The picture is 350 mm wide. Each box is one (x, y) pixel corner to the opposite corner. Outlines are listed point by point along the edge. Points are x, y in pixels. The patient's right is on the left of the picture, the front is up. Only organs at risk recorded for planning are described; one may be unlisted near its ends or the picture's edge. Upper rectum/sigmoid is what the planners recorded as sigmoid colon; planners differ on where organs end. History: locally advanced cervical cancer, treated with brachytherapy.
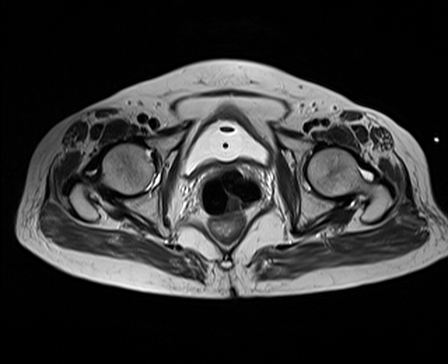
Brachytherapy planning MRI of the pelvis, axial T2 slice, whole slice.
The slice passes near the widest part of the femoral heads. Organs at risk on this slice: the bladder and the rectum. The rectum is 27 x 24 mm in width and depth here. The bladder and the rectum lie 38 mm apart at their closest.
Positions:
- Bladder: box (181, 105) to (272, 177)
- Rectum: box (210, 213) to (244, 243)